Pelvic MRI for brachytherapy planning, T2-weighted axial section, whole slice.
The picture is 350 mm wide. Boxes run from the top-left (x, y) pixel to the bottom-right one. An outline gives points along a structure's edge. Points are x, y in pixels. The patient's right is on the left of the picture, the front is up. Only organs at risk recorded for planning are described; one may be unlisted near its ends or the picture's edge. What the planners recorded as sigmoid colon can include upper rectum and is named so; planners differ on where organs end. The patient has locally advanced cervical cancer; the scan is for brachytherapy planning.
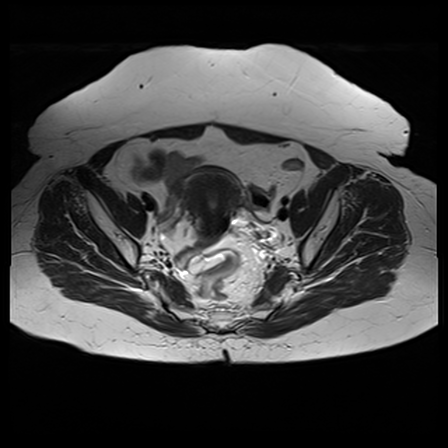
Level: about 5 cm cranial to the center of the femoral heads. The upper rectum/sigmoid colon is seen across the midline.
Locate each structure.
The upper rectum/sigmoid colon lies at outline 202,238 209,240 210,248 230,248 238,254 235,268 216,290 226,296 224,300 205,298 198,294 202,280 226,258 224,255 191,261 186,268 177,263 177,255.